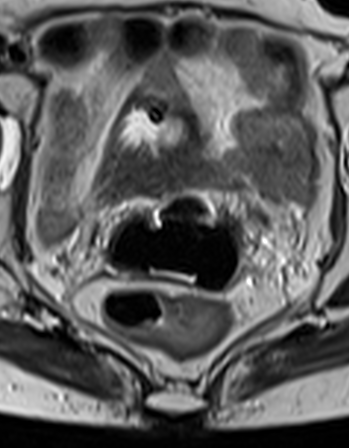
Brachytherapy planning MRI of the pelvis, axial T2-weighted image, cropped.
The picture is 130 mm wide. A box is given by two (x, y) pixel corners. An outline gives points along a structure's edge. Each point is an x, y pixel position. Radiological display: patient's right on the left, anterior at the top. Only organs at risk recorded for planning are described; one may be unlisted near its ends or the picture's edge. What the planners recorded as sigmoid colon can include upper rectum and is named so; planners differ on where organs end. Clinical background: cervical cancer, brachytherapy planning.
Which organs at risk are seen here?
Organs at risk on this image: the urinary bladder and the rectum.
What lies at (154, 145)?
Urinary bladder.
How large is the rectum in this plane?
The rectum is 49 x 26 mm in width and depth here.
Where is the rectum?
Box (103, 288)-(234, 357).
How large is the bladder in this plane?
The urinary bladder is 51 x 54 mm in width and depth on this image.